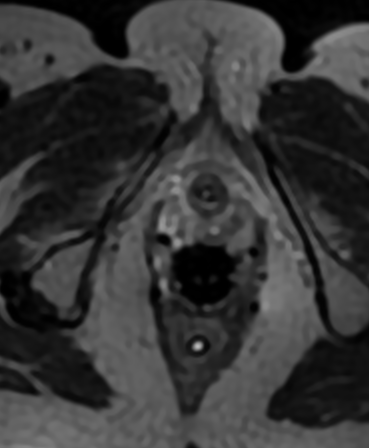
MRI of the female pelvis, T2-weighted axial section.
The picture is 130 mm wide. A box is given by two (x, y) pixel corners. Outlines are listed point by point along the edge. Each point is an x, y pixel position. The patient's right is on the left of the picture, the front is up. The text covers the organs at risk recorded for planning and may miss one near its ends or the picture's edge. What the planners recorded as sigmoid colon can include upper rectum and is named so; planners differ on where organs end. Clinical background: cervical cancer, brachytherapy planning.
This slice includes the rectum. The rectum is 21 x 20 mm in width and depth here.
Structures:
- Rectum: outline (174, 312) (208, 314) (220, 320) (226, 328) (226, 338) (216, 354) (196, 368) (184, 366) (180, 358) (168, 326) (168, 318)